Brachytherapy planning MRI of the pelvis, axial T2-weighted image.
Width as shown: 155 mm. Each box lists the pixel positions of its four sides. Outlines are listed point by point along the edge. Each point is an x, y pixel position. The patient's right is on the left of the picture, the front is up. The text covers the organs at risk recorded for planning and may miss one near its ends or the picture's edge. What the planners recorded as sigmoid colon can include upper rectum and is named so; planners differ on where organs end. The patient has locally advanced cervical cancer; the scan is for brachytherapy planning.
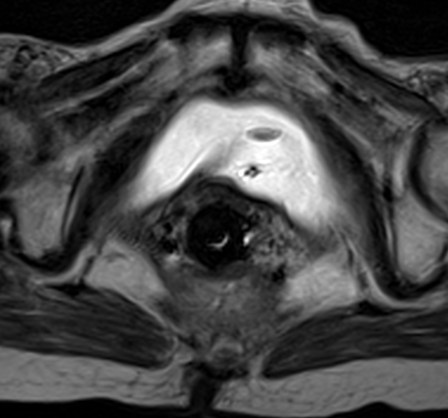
The rectum is 43 x 26 mm in width and depth here.
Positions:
- Urinary bladder: outline (195, 93) (275, 100) (299, 110) (346, 185) (348, 228) (334, 242) (322, 242) (278, 204) (225, 176) (202, 176) (159, 204) (121, 214) (114, 207) (121, 180)
- Rectum: outline (171, 263) (221, 275) (278, 273) (285, 280) (282, 299) (259, 330) (237, 337) (202, 337) (176, 289) (164, 280) (164, 270)